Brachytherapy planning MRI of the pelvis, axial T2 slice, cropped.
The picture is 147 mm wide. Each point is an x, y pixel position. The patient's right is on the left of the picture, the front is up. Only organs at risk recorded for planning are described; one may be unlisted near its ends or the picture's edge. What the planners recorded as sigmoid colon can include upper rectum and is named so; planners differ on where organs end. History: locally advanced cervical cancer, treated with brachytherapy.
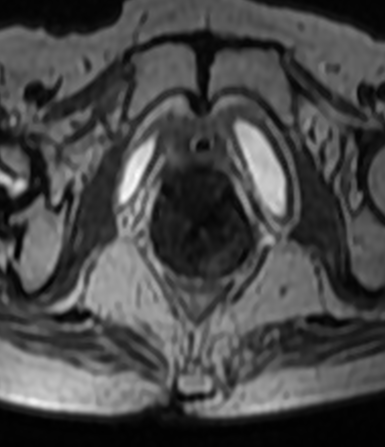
This slice cuts the urinary bladder in two places.
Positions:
- Urinary bladder (part 1): (133, 170)
- Urinary bladder (part 2): (268, 182)